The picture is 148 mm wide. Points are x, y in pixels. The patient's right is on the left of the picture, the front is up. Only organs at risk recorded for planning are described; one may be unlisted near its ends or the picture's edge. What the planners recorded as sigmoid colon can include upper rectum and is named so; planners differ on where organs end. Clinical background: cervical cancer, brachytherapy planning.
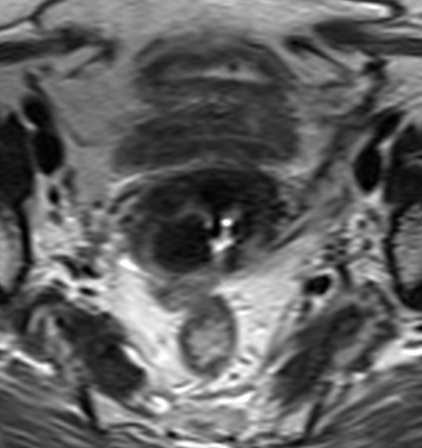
MRI of the female pelvis, axial T2 slice, cropped.
Organs at risk on this slice: the bladder and the upper rectum/sigmoid.
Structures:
- Bladder: (213, 95)
- Upper rectum/sigmoid: (210, 336)